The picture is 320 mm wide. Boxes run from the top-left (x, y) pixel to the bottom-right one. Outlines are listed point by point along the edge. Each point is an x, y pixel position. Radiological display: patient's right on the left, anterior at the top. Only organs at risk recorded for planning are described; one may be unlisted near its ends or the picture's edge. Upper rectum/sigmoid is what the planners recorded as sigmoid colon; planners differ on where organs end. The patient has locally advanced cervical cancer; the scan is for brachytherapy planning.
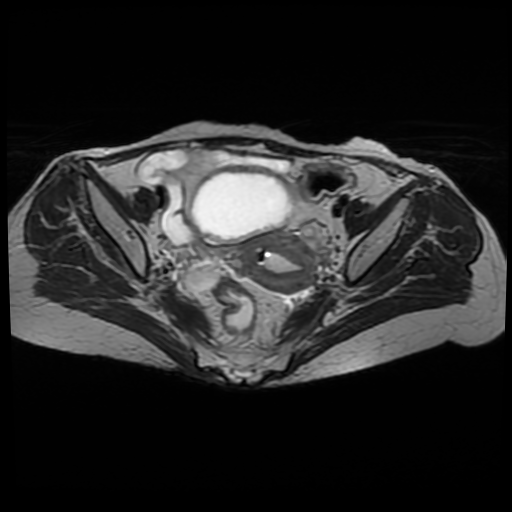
Pelvic MRI, axial T2 slice, full field of view.
The slice passes about 4.5 cm cranial to the center of the femoral heads. Organs at risk on this image: the bladder and the upper rectum/sigmoid. The bladder is 68 x 46 mm in width and depth on this image. The upper rectum/sigmoid is seen to the patient's right of the midline.
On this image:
- Bladder: box (189, 167) to (296, 239)
- Upper rectum/sigmoid: box (213, 276) to (255, 335)